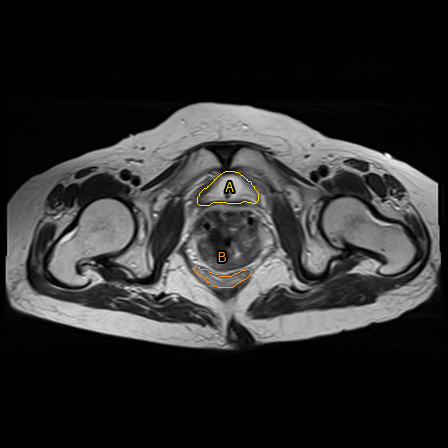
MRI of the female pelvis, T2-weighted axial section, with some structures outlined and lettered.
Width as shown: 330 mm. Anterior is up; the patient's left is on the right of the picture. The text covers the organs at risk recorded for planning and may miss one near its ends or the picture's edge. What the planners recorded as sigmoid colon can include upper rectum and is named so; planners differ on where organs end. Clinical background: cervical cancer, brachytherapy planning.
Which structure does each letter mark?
A: urinary bladder
B: rectum
The slice passes about 1.5 cm below the center of the femoral heads. A gap of 45 mm separates the urinary bladder from the rectum on this image.